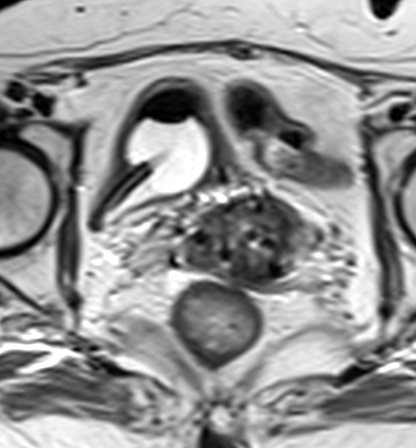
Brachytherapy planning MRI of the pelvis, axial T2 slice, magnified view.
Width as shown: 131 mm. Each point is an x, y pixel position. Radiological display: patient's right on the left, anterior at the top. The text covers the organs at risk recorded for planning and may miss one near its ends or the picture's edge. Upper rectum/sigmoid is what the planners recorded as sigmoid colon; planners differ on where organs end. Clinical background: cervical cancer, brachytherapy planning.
This slice includes the urinary bladder and the rectum. The urinary bladder is 46 x 48 mm in width and depth on this image.
The urinary bladder lies at (172, 140).
The rectum is seen at (213, 321).